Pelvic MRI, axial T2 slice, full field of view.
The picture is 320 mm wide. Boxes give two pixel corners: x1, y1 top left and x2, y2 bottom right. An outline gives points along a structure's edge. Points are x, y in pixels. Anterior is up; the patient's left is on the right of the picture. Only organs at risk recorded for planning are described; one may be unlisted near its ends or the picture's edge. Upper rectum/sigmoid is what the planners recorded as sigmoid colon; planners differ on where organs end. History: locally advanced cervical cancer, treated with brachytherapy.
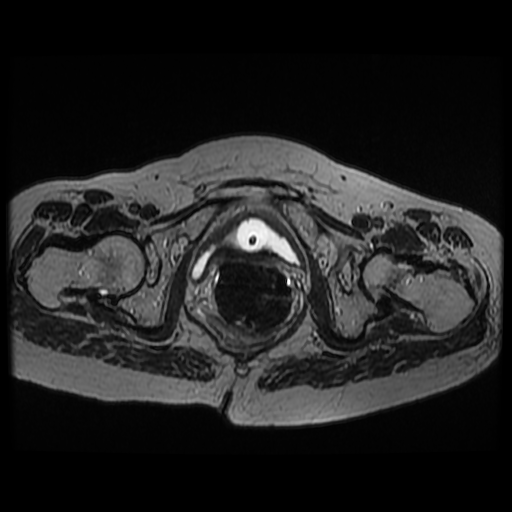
This image is taken about 1.5 cm caudal to the center of the femoral heads. Organs at risk on this image: the urinary bladder and the rectum. The urinary bladder measures 7.4 x 4.5 cm (width x depth). The urinary bladder and the rectum lie 22 mm apart at their closest.
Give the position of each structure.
The urinary bladder is seen at outline 249,210 266,211 276,217 303,252 306,258 305,266 298,268 266,250 244,252 221,247 214,252 201,279 191,280 189,270 207,233 229,218.
The rectum lies at outline 210,315 215,316 232,331 252,334 268,330 271,332 272,337 269,341 256,345 242,345 228,342 218,336 208,326 206,319.